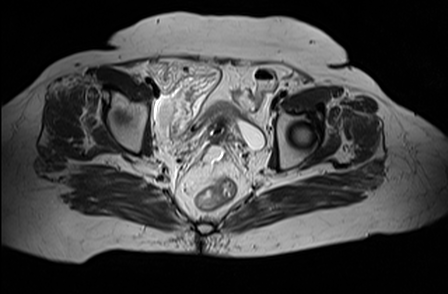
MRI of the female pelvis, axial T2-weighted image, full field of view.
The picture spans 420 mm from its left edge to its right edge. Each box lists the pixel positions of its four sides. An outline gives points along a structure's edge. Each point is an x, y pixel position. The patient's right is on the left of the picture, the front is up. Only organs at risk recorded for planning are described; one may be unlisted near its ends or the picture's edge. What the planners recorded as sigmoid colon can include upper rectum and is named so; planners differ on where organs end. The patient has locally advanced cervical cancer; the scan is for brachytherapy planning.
The slice passes about 2 cm cranial to the center of the femoral heads. The rectum measures 37 x 34 mm (width x depth).
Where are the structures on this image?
The bladder is seen at outline (219, 102) (231, 102) (234, 104) (254, 125) (263, 132) (265, 135) (265, 144) (259, 150) (254, 150) (245, 142) (242, 135) (237, 128) (235, 123) (237, 118) (228, 109) (221, 109) (212, 115) (199, 129) (196, 129) (193, 126) (202, 114).
Rectum: outline (223, 175) (226, 175) (234, 184) (233, 196) (226, 203) (214, 210) (200, 209) (196, 205) (196, 198).
The left femoral head lies at outline (297, 126) (304, 126) (310, 132) (310, 139) (305, 143) (296, 143) (293, 140) (293, 130).